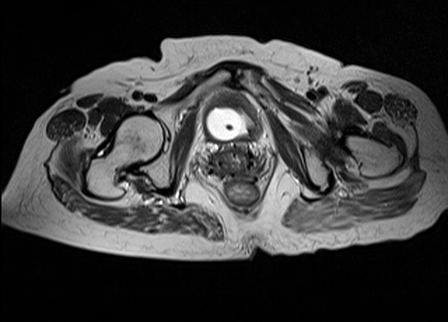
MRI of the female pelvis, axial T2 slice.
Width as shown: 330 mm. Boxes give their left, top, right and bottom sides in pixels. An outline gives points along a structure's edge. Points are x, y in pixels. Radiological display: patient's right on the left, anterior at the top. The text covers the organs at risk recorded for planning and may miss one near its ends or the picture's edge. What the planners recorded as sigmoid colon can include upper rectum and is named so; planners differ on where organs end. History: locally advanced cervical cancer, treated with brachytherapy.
The slice passes about 2 cm below the center of the femoral heads. This slice includes the urinary bladder and the rectum. The rectum is 2.5 x 1.8 cm in width and depth here.
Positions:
- Urinary bladder: box left=203, top=94, right=261, bottom=140
- Rectum: box left=225, top=181, right=258, bottom=203